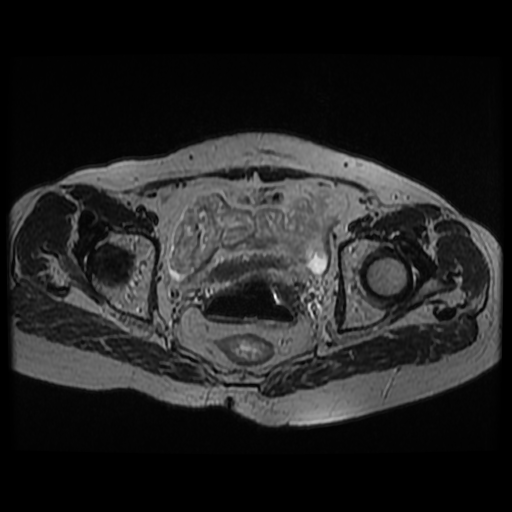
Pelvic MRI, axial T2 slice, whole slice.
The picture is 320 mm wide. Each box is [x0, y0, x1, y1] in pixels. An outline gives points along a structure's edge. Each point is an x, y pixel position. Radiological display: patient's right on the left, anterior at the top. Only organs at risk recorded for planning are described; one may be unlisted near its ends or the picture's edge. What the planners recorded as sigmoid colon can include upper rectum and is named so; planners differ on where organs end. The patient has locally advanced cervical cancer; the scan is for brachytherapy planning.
Level: about 1.5 cm above the center of the femoral heads. Organs at risk on this image: the urinary bladder, the rectum and the left femoral head. The rectum is 34 x 19 mm in width and depth here. This slice cuts the urinary bladder in two places.
[{"name": "urinary bladder (part 1)", "at": "outline 257,253 285,253 291,256 292,261 283,267 249,271 214,285 206,283 205,278 208,273 220,263"}, {"name": "urinary bladder (part 2)", "at": "outline 266,184 273,185 274,193 276,194 280,192 283,193 284,195 283,199 269,206 243,205 242,200 248,193"}, {"name": "rectum", "at": "outline 229,335 259,336 271,344 272,354 268,359 258,365 248,365 236,362 218,345 220,338"}, {"name": "left femoral head", "at": "outline 384,257 392,257 404,266 404,282 400,290 390,297 376,294 368,282 369,265 375,259"}]